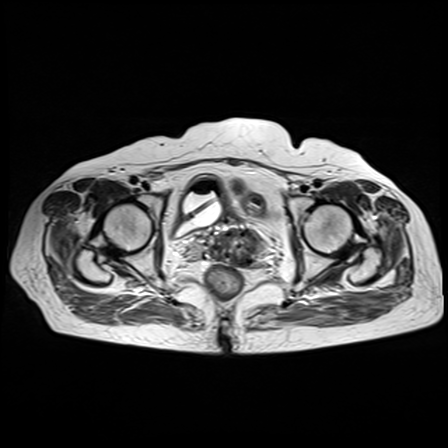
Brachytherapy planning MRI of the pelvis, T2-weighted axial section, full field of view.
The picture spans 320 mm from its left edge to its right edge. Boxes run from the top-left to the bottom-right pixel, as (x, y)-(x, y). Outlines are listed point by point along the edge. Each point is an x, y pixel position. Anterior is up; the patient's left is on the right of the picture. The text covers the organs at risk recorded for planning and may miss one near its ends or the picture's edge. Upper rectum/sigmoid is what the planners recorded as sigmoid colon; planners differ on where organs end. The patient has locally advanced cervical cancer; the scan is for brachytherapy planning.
Level: near the widest part of the femoral heads. Organs at risk on this image: the bladder, the rectum and both femoral heads. The bladder measures 54 x 48 mm (width x depth). The rectum is 27 x 26 mm in width and depth here. The bladder and the rectum lie 28 mm apart at their closest.
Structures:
- Bladder: box (168, 174)-(243, 240)
- Rectum: box (206, 265)-(243, 300)
- Right femoral head: box (104, 204)-(152, 250)
- Left femoral head: box (304, 204)-(350, 251)